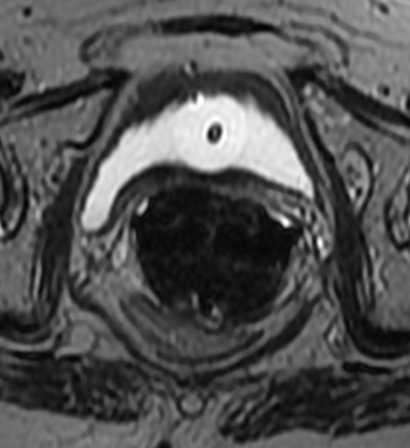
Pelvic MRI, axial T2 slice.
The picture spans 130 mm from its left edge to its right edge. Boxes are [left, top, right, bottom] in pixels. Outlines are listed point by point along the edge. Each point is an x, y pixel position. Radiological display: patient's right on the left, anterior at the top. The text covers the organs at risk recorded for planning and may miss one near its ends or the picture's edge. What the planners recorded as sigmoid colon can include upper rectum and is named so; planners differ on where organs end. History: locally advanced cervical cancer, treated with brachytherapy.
The urinary bladder is 7.7 x 5.2 cm in width and depth on this image. The rectum is 4.1 x 2.1 cm in width and depth here. The urinary bladder and the rectum lie 23 mm apart at their closest.
The urinary bladder lies at outline 160,70 253,72 271,79 316,168 316,194 304,198 239,166 166,164 143,172 125,190 103,229 81,229 77,202 85,180 139,85.
The rectum lies at outline 133,297 145,299 156,310 188,330 243,330 249,334 251,344 241,354 229,354 208,362 176,362 151,342 131,320 125,304.